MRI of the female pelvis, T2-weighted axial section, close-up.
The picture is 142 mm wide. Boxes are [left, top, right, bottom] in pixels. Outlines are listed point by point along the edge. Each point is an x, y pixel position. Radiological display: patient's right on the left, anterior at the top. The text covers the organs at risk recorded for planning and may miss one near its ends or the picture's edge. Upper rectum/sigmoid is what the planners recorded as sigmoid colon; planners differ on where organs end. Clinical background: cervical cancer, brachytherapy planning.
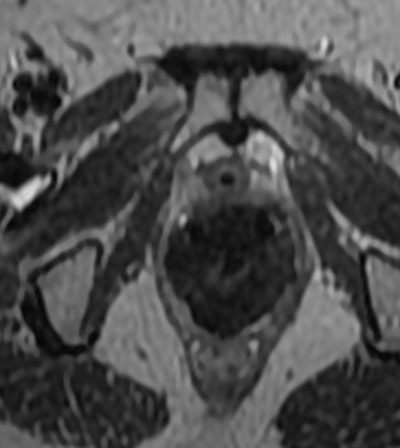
Organs at risk on this slice: the rectum. The rectum is 2.7 x 2.0 cm in width and depth here.
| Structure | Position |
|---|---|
| rectum | outline 194,337 201,337 209,348 240,346 249,339 255,339 262,346 262,354 251,372 234,390 212,392 198,381 187,354 187,343 |